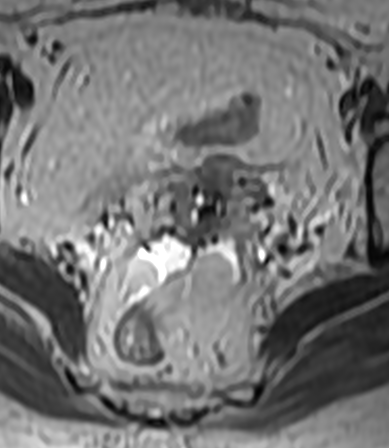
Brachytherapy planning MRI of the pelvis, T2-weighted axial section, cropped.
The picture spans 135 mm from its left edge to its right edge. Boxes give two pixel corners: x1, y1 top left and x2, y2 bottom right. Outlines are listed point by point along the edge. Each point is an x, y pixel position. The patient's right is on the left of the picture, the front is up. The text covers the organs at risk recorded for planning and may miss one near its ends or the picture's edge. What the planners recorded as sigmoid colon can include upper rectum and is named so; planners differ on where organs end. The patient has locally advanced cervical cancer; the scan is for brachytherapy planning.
The urinary bladder measures 3.0 x 1.8 cm (width x depth). The rectum measures 1.8 x 2.2 cm (width x depth).
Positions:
- Urinary bladder: box x1=177 y1=94 x2=261 y2=145
- Rectum: box x1=110 y1=304 x2=161 y2=365